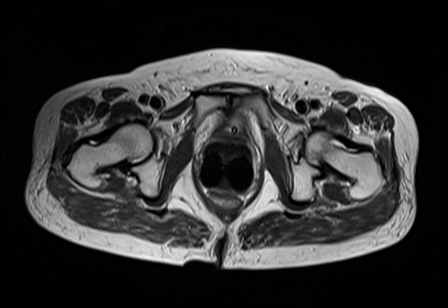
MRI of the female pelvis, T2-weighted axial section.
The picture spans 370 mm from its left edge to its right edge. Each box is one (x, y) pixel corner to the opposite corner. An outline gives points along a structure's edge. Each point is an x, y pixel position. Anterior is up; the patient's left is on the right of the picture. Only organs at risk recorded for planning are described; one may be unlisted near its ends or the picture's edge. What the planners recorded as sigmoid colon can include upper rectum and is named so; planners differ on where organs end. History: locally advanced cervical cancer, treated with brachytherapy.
This image is taken about 1 cm below the center of the femoral heads. The rectum is 29 x 17 mm in width and depth here.
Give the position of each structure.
Rectum: box (206, 193) to (240, 213).